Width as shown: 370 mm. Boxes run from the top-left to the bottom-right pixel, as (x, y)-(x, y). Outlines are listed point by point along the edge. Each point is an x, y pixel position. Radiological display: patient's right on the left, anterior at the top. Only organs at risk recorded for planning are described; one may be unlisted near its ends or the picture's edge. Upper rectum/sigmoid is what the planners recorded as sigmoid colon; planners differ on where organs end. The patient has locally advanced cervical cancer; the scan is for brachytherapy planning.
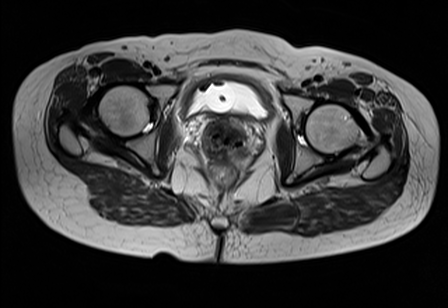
MRI of the female pelvis, axial T2-weighted image, full field of view.
This image is taken near the widest part of the femoral heads. Organs at risk on this slice: the urinary bladder, the rectum and both femoral heads. On this section the femoral heads are 45 mm (right) and 45 mm (left) across.
The urinary bladder occupies outline (213, 76) (242, 76) (259, 81) (270, 95) (270, 102) (275, 108) (273, 114) (266, 119) (254, 119) (235, 114) (210, 114) (193, 115) (182, 121) (179, 108) (185, 88) (200, 79).
The rectum is seen at outline (209, 164) (224, 164) (234, 167) (238, 172) (238, 177) (230, 188) (221, 188) (210, 177) (207, 170).
Right femoral head: outline (109, 87) (135, 87) (143, 94) (147, 119) (136, 133) (119, 135) (111, 130) (101, 119) (101, 101).
The left femoral head occupies outline (319, 107) (342, 107) (357, 126) (356, 140) (335, 151) (321, 150) (314, 146) (307, 135) (307, 122) (310, 115).